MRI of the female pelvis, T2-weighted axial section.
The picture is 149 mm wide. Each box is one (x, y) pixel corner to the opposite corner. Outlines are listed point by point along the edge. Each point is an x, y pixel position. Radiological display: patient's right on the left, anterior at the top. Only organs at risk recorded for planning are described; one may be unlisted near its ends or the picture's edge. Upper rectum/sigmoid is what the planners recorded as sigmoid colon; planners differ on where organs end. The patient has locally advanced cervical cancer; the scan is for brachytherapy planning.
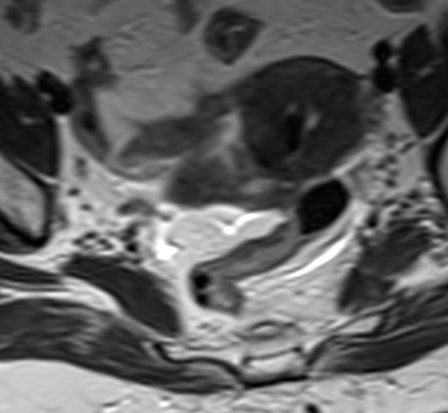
Organs at risk on this image: the upper rectum/sigmoid. The upper rectum/sigmoid is seen across the midline.
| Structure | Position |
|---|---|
| upper rectum/sigmoid | outline 193,166 225,166 240,181 299,181 315,190 336,181 349,197 305,249 240,280 234,287 243,296 240,305 197,305 187,296 193,268 243,237 268,231 287,212 184,203 175,181 |